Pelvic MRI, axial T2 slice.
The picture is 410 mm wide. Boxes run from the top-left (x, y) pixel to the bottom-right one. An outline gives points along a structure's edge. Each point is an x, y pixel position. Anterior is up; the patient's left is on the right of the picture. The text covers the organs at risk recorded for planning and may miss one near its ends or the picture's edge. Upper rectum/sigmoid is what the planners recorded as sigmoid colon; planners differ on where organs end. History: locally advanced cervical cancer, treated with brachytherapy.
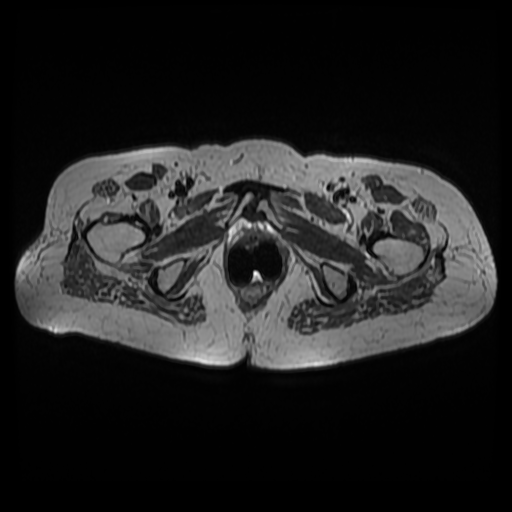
This image is taken about 3 cm caudal to the center of the femoral heads. Organs at risk on this slice: the rectum. The rectum is 26 x 15 mm in width and depth here.
The rectum is seen at outline 263,285 268,285 270,286 271,289 265,297 256,303 251,303 247,301 240,293 241,290 243,289 247,290.